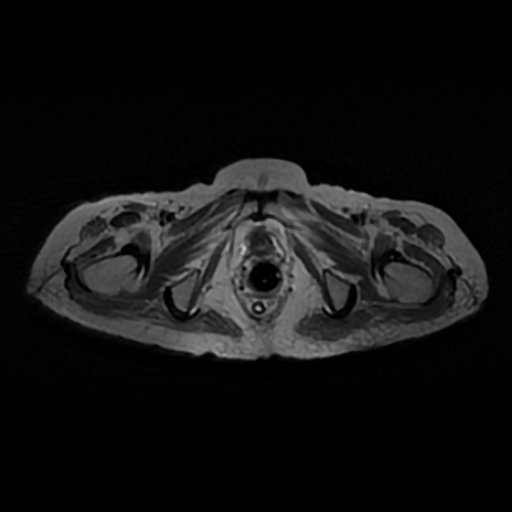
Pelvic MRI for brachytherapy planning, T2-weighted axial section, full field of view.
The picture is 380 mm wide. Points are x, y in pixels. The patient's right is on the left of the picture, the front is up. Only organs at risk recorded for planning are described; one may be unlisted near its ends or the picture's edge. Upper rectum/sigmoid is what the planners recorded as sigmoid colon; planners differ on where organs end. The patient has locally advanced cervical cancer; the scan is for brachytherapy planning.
This image is taken about 3 cm below the center of the femoral heads. Organs at risk on this slice: the rectum. The rectum is 27 x 17 mm in width and depth here.
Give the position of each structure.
The rectum lies at (257, 306).